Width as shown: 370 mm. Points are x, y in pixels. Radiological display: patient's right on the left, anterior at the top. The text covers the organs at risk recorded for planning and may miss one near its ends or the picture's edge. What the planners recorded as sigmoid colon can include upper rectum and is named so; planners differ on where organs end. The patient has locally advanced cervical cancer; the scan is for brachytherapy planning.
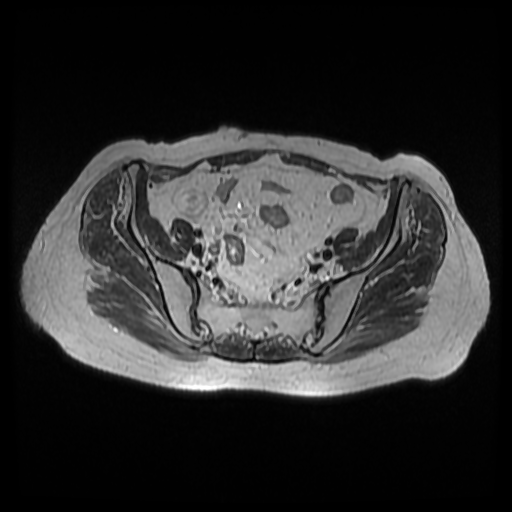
Pelvic MRI, T2-weighted axial section, full field of view.
This image is taken about 6.5 cm cranial to the center of the femoral heads. The upper rectum/sigmoid is seen to the patient's right of the midline.
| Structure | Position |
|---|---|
| upper rectum/sigmoid | (235, 248) |